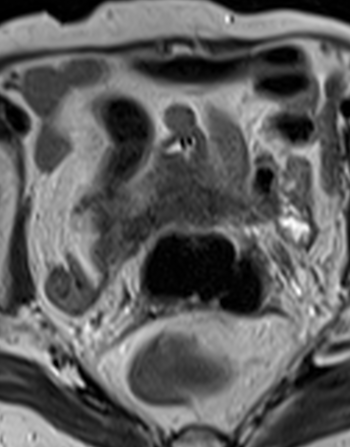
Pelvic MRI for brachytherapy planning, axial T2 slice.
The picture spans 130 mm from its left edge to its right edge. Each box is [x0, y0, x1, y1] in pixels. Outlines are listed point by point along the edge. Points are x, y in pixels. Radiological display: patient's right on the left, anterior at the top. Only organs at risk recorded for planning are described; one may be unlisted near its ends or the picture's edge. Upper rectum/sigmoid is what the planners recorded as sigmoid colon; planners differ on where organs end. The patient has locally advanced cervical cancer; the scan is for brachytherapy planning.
This slice includes the urinary bladder and the rectum. The rectum is 4.1 x 3.0 cm in width and depth here. A gap of 58 mm separates the urinary bladder from the rectum on this image.
[{"name": "urinary bladder", "at": "box [161, 103, 205, 169]"}, {"name": "rectum", "at": "box [131, 323, 241, 403]"}]